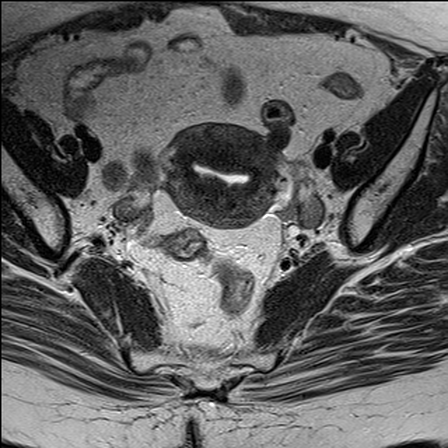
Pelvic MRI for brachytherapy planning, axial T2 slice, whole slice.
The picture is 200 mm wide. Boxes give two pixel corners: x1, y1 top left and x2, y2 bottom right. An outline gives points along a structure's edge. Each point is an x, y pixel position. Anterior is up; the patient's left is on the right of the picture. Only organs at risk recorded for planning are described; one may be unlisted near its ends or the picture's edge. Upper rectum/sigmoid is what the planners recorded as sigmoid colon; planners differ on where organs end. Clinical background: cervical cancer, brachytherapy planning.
This image is taken about 4.5 cm cranial to the center of the femoral heads. Organs at risk on this slice: the upper rectum/sigmoid. This slice cuts the upper rectum/sigmoid in two places.
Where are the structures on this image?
Upper rectum/sigmoid (part 1): outline 186,228 193,228 203,235 202,254 192,259 181,259 161,249 160,241 165,234.
The upper rectum/sigmoid (part 2) lies at outline 223,261 233,263 240,270 248,272 252,276 252,289 247,307 238,314 227,312 220,305 220,294 224,283 219,272 219,265.